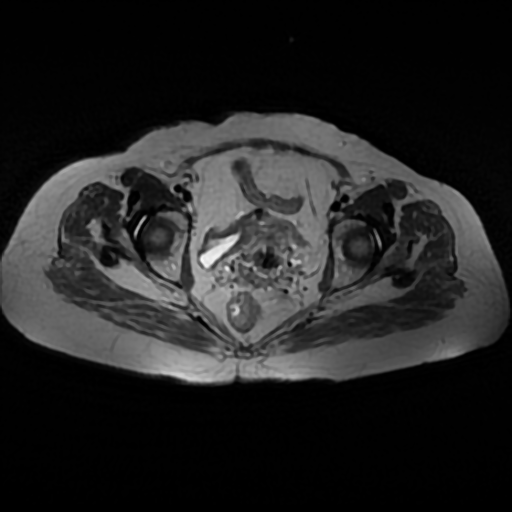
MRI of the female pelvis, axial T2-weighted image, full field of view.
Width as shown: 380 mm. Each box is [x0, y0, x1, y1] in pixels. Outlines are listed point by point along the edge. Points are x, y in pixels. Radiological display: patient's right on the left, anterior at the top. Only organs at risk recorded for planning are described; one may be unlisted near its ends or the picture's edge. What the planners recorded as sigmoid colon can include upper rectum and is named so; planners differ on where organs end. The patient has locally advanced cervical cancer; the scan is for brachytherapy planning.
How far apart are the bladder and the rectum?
A gap of 24 mm separates the bladder from the rectum on this image.
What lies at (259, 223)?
Bladder.
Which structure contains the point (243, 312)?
Rectum.
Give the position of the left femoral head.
Outline 355,234 364,236 369,241 369,252 363,258 355,258 348,251 348,240.
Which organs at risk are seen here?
Organs at risk on this slice: the bladder, the rectum and both femoral heads.
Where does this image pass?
The slice passes about 1.5 cm cranial to the center of the femoral heads.